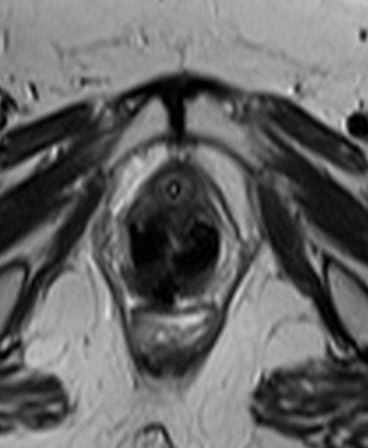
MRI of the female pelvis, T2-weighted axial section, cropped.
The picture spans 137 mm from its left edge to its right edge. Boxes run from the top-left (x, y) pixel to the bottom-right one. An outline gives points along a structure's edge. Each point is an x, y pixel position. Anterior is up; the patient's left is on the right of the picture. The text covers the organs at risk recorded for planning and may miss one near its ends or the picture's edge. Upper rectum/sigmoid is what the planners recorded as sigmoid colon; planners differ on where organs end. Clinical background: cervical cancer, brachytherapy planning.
Organs at risk on this slice: the rectum. The rectum measures 3.1 x 1.8 cm (width x depth).
[{"name": "rectum", "at": "outline 139,308 160,318 177,318 181,315 192,315 202,308 213,308 216,315 213,322 206,325 202,332 181,350 174,354 163,354 156,350 139,329 139,322 135,318 135,311"}]